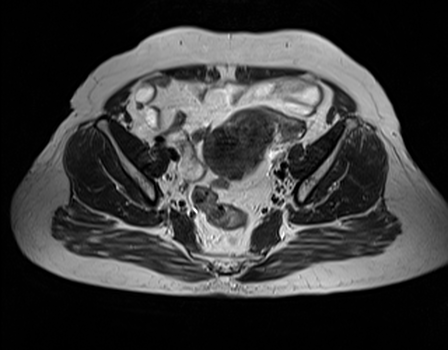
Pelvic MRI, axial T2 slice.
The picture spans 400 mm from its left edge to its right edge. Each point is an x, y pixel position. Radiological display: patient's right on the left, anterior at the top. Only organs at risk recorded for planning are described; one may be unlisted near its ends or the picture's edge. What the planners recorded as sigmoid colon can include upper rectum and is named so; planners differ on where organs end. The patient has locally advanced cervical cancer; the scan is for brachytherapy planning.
Level: about 5 cm above the center of the femoral heads. This slice includes the upper rectum/sigmoid colon. The upper rectum/sigmoid colon is seen across the midline.
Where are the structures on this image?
The upper rectum/sigmoid colon is seen at (226, 216).